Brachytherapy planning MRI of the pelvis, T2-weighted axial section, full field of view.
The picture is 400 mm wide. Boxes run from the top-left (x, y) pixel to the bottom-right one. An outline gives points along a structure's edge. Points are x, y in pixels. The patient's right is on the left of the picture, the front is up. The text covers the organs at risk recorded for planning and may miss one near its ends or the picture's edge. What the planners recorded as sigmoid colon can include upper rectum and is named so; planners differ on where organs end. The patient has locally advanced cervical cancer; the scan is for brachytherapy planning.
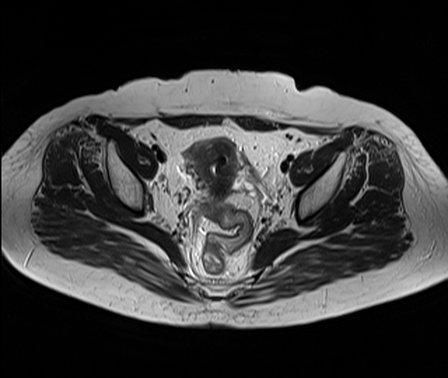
The slice passes about 4.5 cm above the center of the femoral heads. Organs at risk on this image: the upper rectum/sigmoid colon. The upper rectum/sigmoid colon lies across the midline.
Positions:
- Upper rectum/sigmoid colon: outline 209,205 235,206 245,210 252,220 251,234 235,251 228,254 221,247 223,269 219,273 210,273 202,265 206,235 212,231 234,234 237,228 224,228 209,220 205,216 205,209